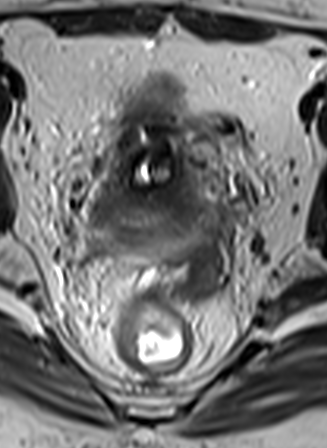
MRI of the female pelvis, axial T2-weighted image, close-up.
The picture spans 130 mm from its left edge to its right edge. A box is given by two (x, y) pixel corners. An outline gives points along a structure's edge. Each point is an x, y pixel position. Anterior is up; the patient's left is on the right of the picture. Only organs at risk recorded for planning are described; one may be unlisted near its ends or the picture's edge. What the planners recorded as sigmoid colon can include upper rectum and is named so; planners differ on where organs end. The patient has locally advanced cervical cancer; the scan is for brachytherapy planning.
Organs at risk on this image: the bladder and the upper rectum/sigmoid. The bladder is 20 x 14 mm in width and depth on this image. The upper rectum/sigmoid lies across the midline.
[{"name": "bladder", "at": "box (195, 113)-(245, 147)"}, {"name": "upper rectum/sigmoid", "at": "box (117, 242)-(226, 377)"}]